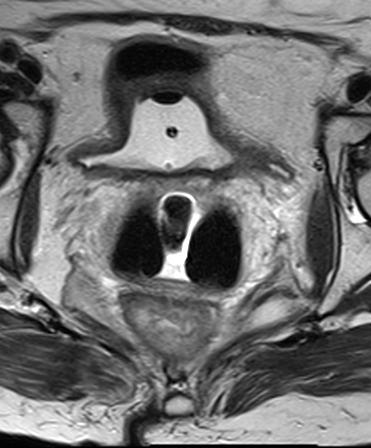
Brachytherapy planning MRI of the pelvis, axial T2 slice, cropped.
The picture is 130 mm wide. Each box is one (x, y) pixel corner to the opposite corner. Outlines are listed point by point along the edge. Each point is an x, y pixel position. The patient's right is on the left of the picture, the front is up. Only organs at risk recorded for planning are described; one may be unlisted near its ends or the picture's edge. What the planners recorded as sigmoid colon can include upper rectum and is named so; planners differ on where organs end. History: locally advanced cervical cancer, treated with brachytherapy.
The rectum measures 36 x 23 mm (width x depth).
The bladder lies at outline 125,38 184,41 209,50 216,113 236,134 277,150 293,177 270,170 107,175 75,170 72,150 107,132 104,58.
The rectum lies at outline 127,291 154,291 213,304 218,309 218,323 197,350 186,356 163,354 122,315 118,300.